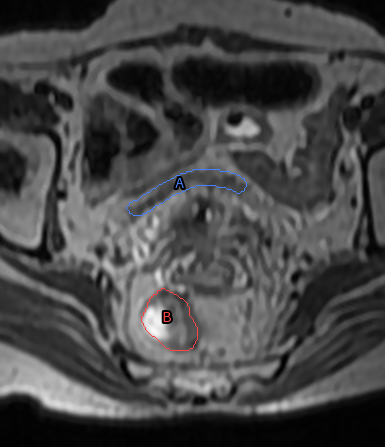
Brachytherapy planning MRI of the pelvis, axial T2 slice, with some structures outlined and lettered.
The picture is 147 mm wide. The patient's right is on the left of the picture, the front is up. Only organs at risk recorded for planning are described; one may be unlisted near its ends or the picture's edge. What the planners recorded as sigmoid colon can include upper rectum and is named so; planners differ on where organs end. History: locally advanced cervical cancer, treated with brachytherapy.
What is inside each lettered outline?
A: urinary bladder
B: rectum
The rectum measures 22 x 24 mm (width x depth). The urinary bladder appears as two separate parts on this slice.